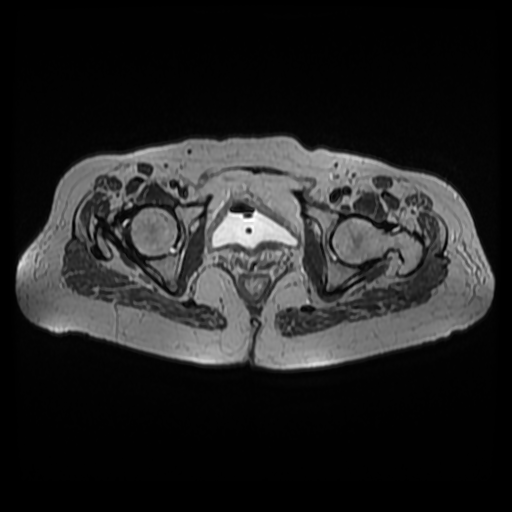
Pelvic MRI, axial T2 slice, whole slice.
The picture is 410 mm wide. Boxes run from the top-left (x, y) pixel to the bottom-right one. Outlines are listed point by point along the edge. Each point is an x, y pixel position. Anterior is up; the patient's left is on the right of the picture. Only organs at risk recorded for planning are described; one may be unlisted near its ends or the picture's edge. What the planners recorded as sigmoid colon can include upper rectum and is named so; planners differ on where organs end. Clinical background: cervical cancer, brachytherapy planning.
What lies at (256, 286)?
Rectum.
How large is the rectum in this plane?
The rectum is 2.2 x 1.8 cm in width and depth here.
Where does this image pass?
Level: about 0.5 cm caudal to the center of the femoral heads.
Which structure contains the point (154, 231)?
Right femoral head.
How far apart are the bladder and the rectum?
A gap of 19 mm separates the urinary bladder from the rectum on this image.
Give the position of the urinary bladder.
Box (208, 186) to (298, 252).